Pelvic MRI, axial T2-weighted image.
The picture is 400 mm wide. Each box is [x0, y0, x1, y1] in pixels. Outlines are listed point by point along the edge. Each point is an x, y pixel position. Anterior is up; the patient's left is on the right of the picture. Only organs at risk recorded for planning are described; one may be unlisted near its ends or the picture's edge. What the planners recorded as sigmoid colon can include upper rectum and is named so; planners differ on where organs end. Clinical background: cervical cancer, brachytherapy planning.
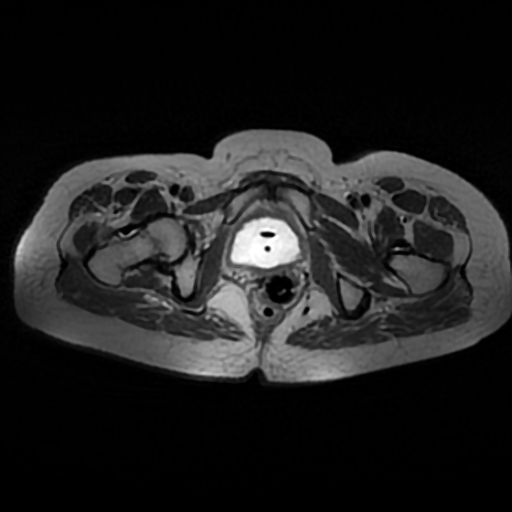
The slice passes about 2.5 cm below the center of the femoral heads. Organs at risk on this image: the bladder and the rectum.
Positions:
- Bladder: outline 260,208 271,213 279,209 294,219 305,237 306,254 303,259 273,270 227,264 226,254 231,236 246,217
- Rectum: outline 253,291 257,291 263,298 282,308 282,314 276,322 266,324 256,317 251,306 251,293